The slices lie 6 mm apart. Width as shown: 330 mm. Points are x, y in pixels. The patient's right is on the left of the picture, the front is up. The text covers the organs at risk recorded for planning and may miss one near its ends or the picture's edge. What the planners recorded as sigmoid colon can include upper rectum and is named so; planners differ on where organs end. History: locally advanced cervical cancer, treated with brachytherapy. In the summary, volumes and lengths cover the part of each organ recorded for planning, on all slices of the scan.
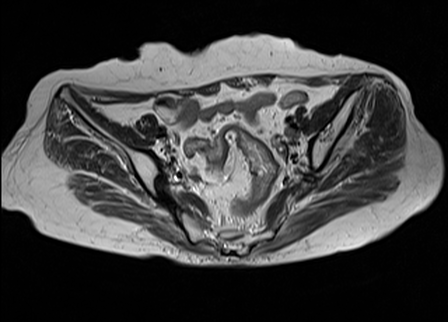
Pelvic MRI: 15 axial T2 slices, superior to inferior.
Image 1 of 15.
This image is taken about 4.5 cm cranial to the center of the femoral heads. Points: upper rectum/sigmoid (263, 167). The upper rectum/sigmoid lies to the patient's left of the midline.
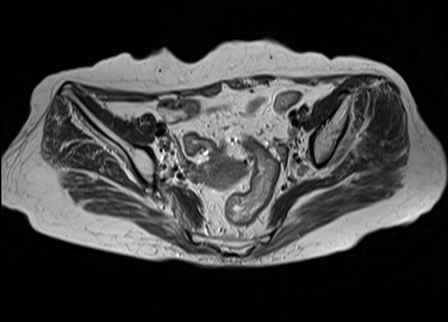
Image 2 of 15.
Level: about 4 cm cranial to the center of the femoral heads. Points: upper rectum/sigmoid (245, 206).
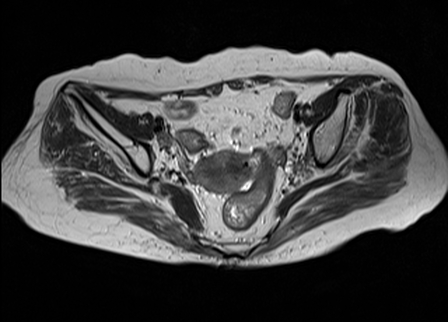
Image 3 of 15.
Level: about 3.5 cm above the center of the femoral heads. Points: upper rectum/sigmoid (240, 212).
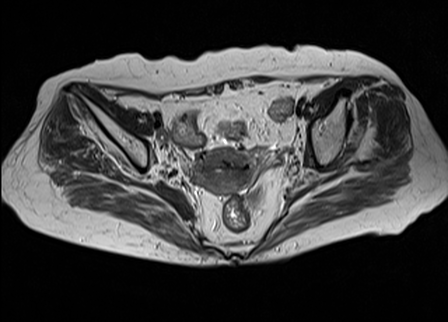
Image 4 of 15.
Level: about 2.5 cm above the center of the femoral heads. Points: rectum (235, 217). The rectum is 1.9 x 2.7 cm in width and depth here.
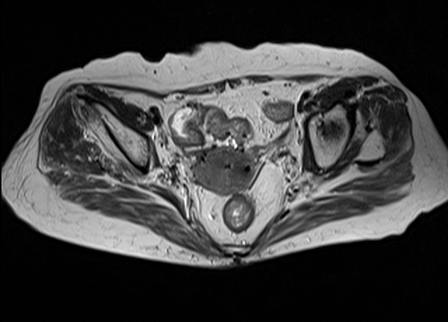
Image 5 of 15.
This image is taken about 2 cm cranial to the center of the femoral heads. Points: rectum (238, 213). The rectum is 2.3 x 2.7 cm in width and depth here.
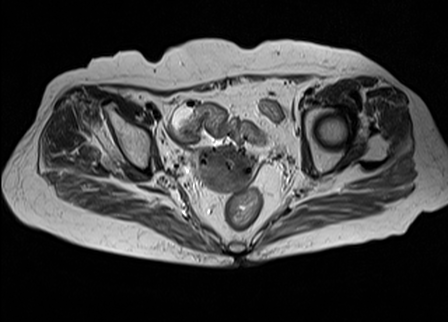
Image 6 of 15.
This image is taken about 1.5 cm above the center of the femoral heads. Points: rectum (241, 210), left femoral head (332, 130).
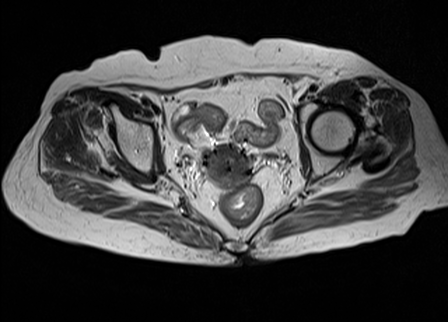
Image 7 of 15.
This image is taken about 1 cm above the center of the femoral heads. Points: bladder (188, 126), rectum (241, 207), left femoral head (331, 132). The bladder measures 1.0 x 1.0 cm (width x depth).
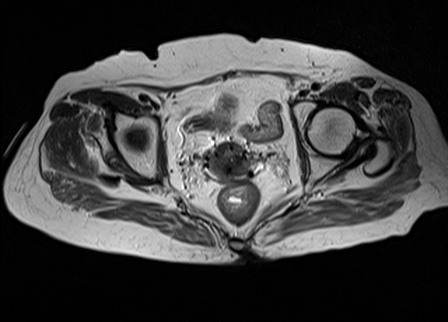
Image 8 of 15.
The slice passes near the center of the femoral heads. Points: bladder (223, 118), rectum (237, 203), left femoral head (331, 132).
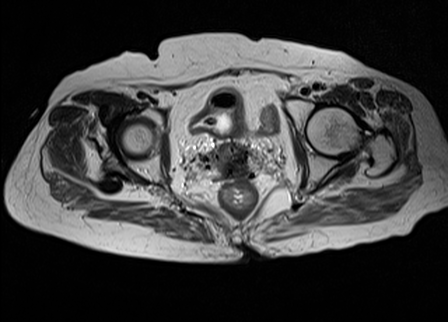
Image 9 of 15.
This image is taken near the center of the femoral heads. Points: bladder (223, 114), rectum (237, 200), right femoral head (139, 137).
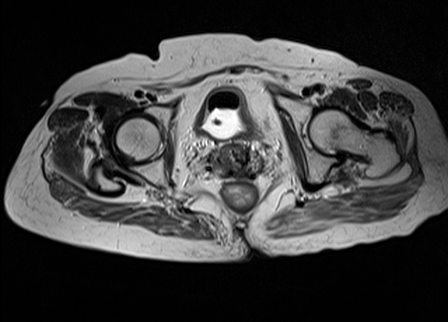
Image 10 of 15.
Level: about 1 cm below the center of the femoral heads. Points: bladder (223, 114), rectum (240, 196), right femoral head (139, 137).
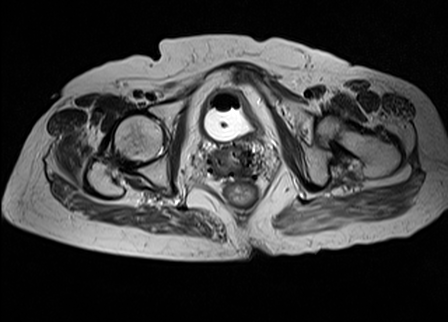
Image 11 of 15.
Level: about 1.5 cm below the center of the femoral heads. Points: bladder (226, 115), rectum (240, 193), right femoral head (136, 139).
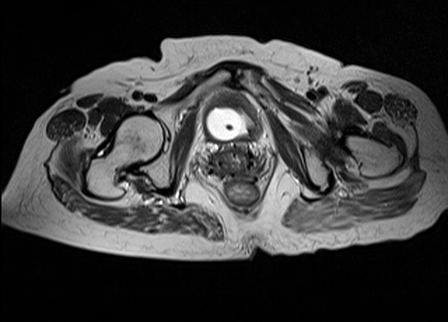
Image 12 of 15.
Level: about 2 cm below the center of the femoral heads. Points: bladder (227, 116), rectum (241, 192). The bladder measures 4.3 x 3.5 cm (width x depth). The rectum measures 2.5 x 1.8 cm (width x depth).
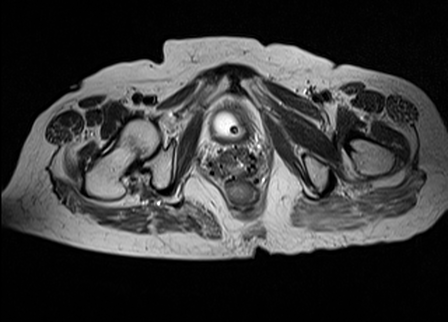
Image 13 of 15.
Level: about 2.5 cm below the center of the femoral heads. Points: bladder (231, 123), rectum (242, 192).
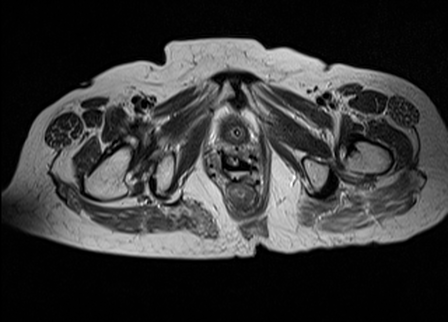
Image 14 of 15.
Level: about 3.5 cm caudal to the center of the femoral heads. Points: rectum (241, 193).
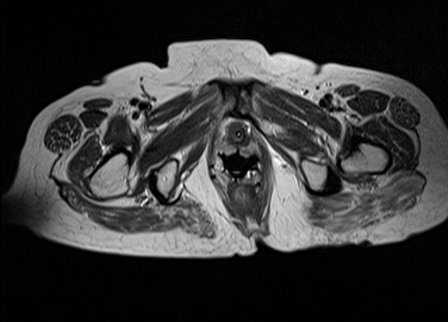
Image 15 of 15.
The slice passes about 4 cm below the center of the femoral heads. Points: rectum (242, 193).
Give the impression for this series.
- The bladder takes up about 42 mL and is 4.2 cm tall as recorded.
- Rectum, recorded part: about 35 mL over 7.2 cm.
- The recorded part of the upper rectum/sigmoid is 2.1 cm tall, about 26 mL.
- The rectum is deepest on image 6 (33 mm front to back).